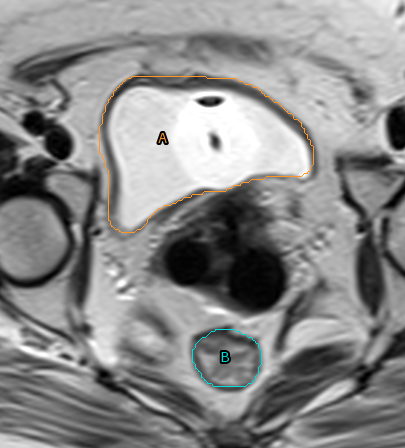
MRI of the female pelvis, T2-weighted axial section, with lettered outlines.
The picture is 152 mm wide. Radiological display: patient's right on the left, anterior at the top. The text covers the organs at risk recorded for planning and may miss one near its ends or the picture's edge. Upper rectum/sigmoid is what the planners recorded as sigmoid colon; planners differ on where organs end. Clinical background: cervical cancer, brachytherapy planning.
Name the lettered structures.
A: urinary bladder
B: rectum
The urinary bladder is 8.1 x 5.9 cm in width and depth on this image.